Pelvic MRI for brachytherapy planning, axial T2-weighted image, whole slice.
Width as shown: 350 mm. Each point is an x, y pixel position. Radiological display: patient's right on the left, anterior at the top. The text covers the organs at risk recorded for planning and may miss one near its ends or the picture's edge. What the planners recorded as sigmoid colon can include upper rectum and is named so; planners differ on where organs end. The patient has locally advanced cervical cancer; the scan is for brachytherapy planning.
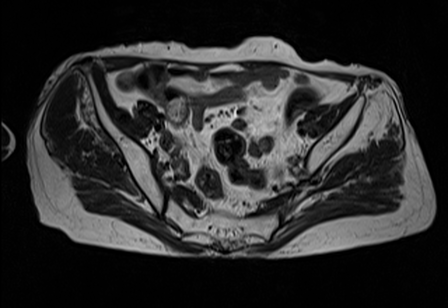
This image is taken about 6 cm cranial to the center of the femoral heads. This slice includes the upper rectum/sigmoid colon. The upper rectum/sigmoid colon is seen to the patient's right of the midline.
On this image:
- Upper rectum/sigmoid colon: (209, 182)